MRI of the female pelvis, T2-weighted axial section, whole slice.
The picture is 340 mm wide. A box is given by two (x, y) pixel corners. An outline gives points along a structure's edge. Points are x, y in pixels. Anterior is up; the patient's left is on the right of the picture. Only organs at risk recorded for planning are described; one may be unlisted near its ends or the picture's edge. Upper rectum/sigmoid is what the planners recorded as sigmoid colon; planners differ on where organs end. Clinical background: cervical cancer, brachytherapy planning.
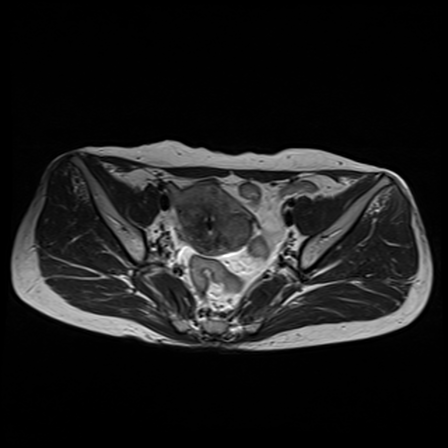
The slice passes about 4.5 cm above the center of the femoral heads. The upper rectum/sigmoid lies across the midline.
[{"name": "upper rectum/sigmoid", "at": "outline (195, 255) (213, 259) (230, 270) (240, 279) (240, 289) (235, 291) (227, 291) (221, 282) (214, 282) (212, 279) (212, 273) (206, 268) (203, 270) (206, 277) (206, 287) (203, 291) (200, 291) (191, 273) (191, 261)"}]